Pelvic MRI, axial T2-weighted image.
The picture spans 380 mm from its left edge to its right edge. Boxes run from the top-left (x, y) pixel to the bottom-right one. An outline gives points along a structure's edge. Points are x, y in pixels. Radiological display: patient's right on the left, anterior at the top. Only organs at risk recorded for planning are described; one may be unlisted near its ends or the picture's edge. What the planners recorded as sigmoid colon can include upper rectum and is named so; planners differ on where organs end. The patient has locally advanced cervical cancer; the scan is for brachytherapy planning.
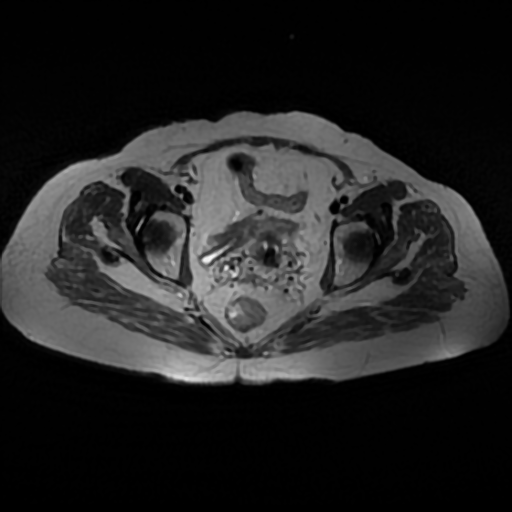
This image is taken about 2 cm above the center of the femoral heads. The urinary bladder measures 7.5 x 4.0 cm (width x depth). The rectum measures 2.8 x 2.5 cm (width x depth). A gap of 31 mm separates the urinary bladder from the rectum on this image.
Positions:
- Urinary bladder: outline 258,211 274,219 294,222 297,226 290,233 280,233 240,244 209,264 202,264 198,261 198,256 203,256 212,248 208,241 209,236 222,233 232,223 249,218
- Rectum: box (227, 296) to (264, 329)